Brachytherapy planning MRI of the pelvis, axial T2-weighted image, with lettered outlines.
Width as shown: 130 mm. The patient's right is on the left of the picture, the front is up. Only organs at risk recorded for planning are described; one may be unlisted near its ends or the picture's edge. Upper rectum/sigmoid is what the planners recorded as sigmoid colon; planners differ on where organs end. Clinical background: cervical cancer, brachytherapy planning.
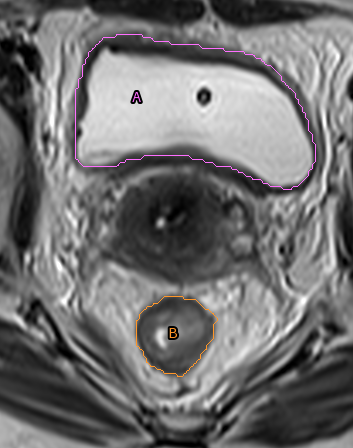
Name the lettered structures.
A: urinary bladder
B: rectum
The urinary bladder is 8.9 x 5.8 cm in width and depth on this image. The rectum measures 3.0 x 3.0 cm (width x depth).